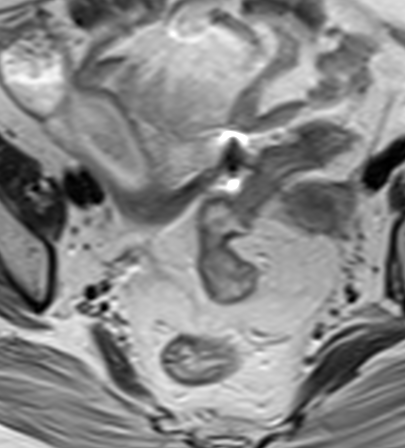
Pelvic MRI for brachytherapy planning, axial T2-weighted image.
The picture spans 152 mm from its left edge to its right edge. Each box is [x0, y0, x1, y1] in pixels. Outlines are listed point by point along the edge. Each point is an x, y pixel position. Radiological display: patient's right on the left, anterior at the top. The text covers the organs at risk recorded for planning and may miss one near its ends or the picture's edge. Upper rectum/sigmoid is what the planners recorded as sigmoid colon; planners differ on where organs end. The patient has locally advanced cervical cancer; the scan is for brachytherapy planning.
This slice includes the urinary bladder and the upper rectum/sigmoid. The urinary bladder measures 2.2 x 1.8 cm (width x depth). This slice cuts the upper rectum/sigmoid in two places.
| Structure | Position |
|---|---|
| urinary bladder | box [140, 128, 197, 173] |
| upper rectum/sigmoid (part 1) | box [163, 340, 240, 380] |
| upper rectum/sigmoid (part 2) | outline 309,120 344,120 350,123 353,138 344,149 292,175 242,231 234,254 257,277 251,297 210,297 199,268 199,219 204,204 225,199 263,152 286,140 |